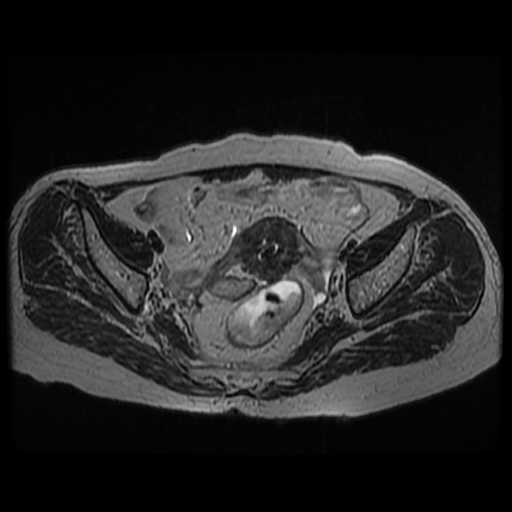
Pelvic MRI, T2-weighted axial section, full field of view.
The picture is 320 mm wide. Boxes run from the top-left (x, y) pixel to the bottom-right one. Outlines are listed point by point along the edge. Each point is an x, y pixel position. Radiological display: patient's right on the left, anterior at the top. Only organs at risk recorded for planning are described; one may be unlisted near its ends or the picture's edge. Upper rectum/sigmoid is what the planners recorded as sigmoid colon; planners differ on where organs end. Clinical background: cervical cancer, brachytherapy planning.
Level: about 4.5 cm above the center of the femoral heads. The upper rectum/sigmoid colon lies across the midline.
On this image:
- Upper rectum/sigmoid colon: outline 279,279 302,284 303,301 298,312 268,341 249,347 234,345 226,331 230,309